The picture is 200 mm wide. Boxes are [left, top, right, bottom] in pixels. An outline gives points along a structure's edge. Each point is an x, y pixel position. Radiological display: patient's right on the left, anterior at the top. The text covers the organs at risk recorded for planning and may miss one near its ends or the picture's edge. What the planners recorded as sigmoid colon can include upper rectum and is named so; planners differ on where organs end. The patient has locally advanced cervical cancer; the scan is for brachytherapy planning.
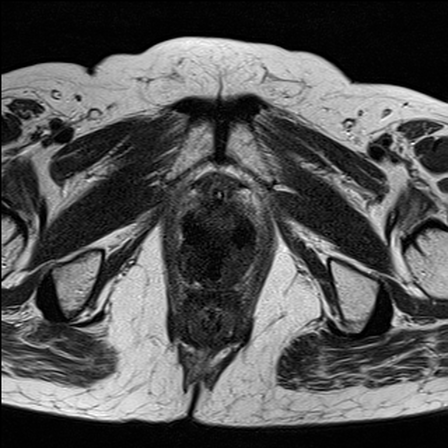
Brachytherapy planning MRI of the pelvis, T2-weighted axial section, full field of view.
This image is taken about 4 cm below the center of the femoral heads. Organs at risk on this image: the rectum. The rectum measures 26 x 25 mm (width x depth).
Positions:
- Rectum: outline 200,290 227,291 238,304 231,332 214,345 193,340 182,326 182,310 189,296